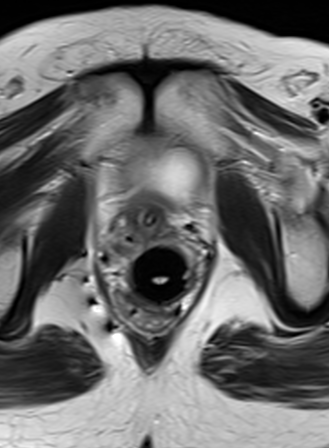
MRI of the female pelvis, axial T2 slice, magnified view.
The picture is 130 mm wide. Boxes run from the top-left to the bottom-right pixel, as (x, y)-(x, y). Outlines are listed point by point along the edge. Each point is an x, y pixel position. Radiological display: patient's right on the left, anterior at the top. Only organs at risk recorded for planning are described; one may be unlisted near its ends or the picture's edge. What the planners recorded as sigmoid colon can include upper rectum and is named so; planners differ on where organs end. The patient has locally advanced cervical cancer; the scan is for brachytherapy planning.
Organs at risk on this slice: the urinary bladder and the rectum. The urinary bladder measures 31 x 25 mm (width x depth). The rectum is 28 x 16 mm in width and depth here.
The urinary bladder occupies outline (173, 145) (198, 151) (205, 163) (205, 178) (196, 196) (180, 207) (171, 207) (154, 194) (136, 189) (129, 180) (133, 158).
The rectum occupies outline (116, 290) (120, 290) (131, 303) (153, 310) (171, 310) (176, 305) (180, 305) (182, 314) (158, 330) (144, 330) (134, 325) (115, 303) (113, 296).